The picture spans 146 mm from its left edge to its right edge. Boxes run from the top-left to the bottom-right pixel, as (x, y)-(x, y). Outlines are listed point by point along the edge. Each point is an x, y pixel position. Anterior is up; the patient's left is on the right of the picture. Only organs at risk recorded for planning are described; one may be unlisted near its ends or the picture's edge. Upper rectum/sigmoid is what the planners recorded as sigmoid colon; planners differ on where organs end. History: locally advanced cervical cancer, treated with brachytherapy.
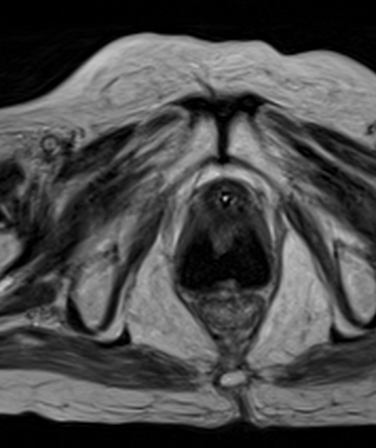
MRI of the female pelvis, T2-weighted axial section, close-up.
The rectum is 23 x 15 mm in width and depth here.
The rectum occupies box (201, 294)-(259, 331).